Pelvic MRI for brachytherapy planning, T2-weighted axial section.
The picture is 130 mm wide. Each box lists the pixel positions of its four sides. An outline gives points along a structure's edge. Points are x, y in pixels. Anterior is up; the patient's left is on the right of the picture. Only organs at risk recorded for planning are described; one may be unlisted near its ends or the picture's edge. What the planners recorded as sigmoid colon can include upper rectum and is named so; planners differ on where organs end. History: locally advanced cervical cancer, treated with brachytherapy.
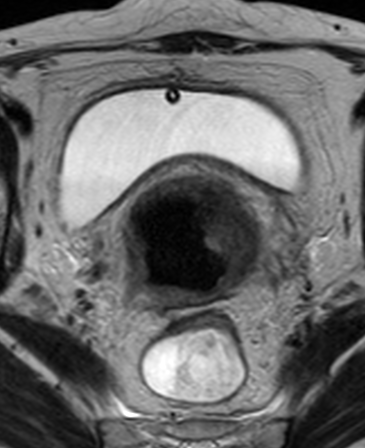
The urinary bladder measures 91 x 53 mm (width x depth). The rectum measures 39 x 32 mm (width x depth).
Urinary bladder: outline (172, 82) (231, 89) (276, 104) (305, 154) (303, 186) (281, 190) (240, 165) (184, 152) (143, 170) (120, 202) (82, 226) (59, 226) (55, 159) (84, 100).
The rectum is seen at outline (190, 312) (220, 312) (231, 321) (244, 375) (224, 400) (172, 398) (147, 391) (138, 380) (138, 355).